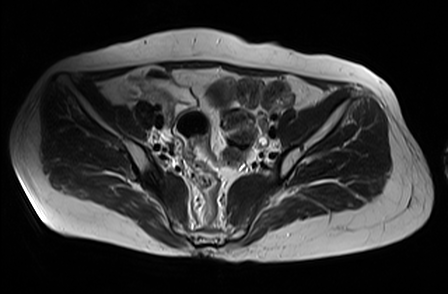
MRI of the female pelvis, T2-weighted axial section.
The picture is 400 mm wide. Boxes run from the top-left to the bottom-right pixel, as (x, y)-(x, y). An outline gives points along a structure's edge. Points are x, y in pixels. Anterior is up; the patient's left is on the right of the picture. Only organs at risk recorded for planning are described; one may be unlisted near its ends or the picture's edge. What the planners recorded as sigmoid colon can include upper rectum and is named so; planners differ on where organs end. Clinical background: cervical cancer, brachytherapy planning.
The slice passes about 6 cm above the center of the femoral heads. Organs at risk on this slice: the upper rectum/sigmoid colon.
[{"name": "upper rectum/sigmoid colon", "at": "box (172, 108)-(220, 226)"}]